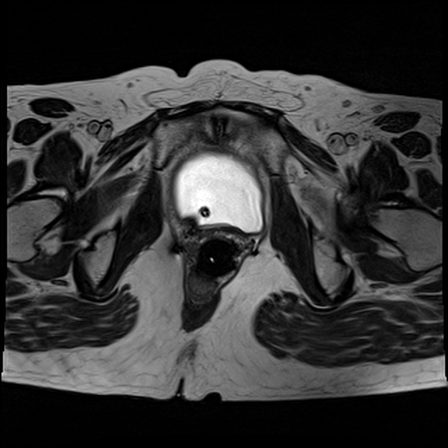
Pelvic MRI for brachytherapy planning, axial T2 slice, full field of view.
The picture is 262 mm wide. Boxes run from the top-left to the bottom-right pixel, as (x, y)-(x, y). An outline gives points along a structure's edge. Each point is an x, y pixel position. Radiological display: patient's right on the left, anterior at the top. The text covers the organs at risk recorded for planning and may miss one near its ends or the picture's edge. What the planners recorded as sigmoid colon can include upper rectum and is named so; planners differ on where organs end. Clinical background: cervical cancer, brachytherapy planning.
This image is taken about 2 cm below the center of the femoral heads. Organs at risk on this image: the bladder. The bladder measures 5.6 x 4.8 cm (width x depth).
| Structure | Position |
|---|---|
| bladder | box (169, 151)-(264, 233) |